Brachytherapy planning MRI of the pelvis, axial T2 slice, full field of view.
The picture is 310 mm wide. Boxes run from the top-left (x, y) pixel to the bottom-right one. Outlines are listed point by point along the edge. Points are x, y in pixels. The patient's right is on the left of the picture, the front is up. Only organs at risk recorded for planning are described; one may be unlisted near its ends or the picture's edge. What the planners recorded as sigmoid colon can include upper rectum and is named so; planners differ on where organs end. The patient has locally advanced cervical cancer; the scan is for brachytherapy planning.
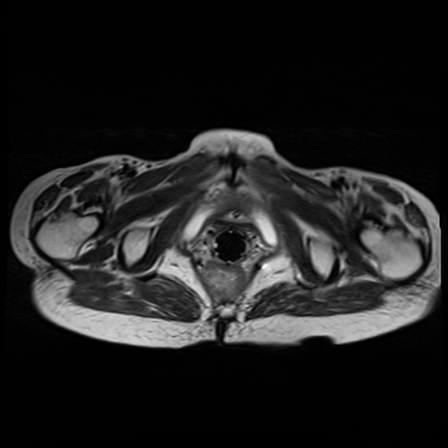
The slice passes about 2.5 cm caudal to the center of the femoral heads. Organs at risk on this image: the bladder. The bladder measures 7.0 x 3.7 cm (width x depth).
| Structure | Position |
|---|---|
| bladder | outline 224,192 248,193 258,199 276,224 279,233 277,242 268,242 261,231 249,223 227,219 212,220 191,240 181,237 181,230 205,198 212,193 |